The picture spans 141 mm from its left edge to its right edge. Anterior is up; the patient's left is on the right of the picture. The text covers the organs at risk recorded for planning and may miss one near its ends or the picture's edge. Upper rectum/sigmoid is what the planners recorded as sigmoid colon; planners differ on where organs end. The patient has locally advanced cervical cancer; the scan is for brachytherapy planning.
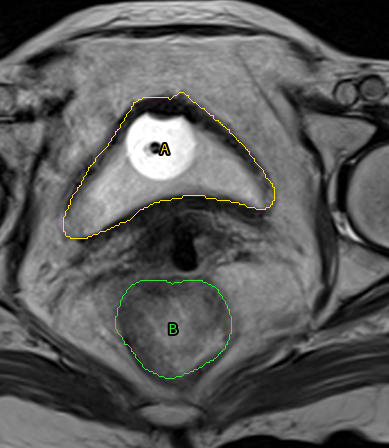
Brachytherapy planning MRI of the pelvis, T2-weighted axial section, with some structures outlined and lettered.
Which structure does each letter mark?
A: urinary bladder
B: rectum
The urinary bladder measures 77 x 53 mm (width x depth). A gap of 22 mm separates the urinary bladder from the rectum on this image.